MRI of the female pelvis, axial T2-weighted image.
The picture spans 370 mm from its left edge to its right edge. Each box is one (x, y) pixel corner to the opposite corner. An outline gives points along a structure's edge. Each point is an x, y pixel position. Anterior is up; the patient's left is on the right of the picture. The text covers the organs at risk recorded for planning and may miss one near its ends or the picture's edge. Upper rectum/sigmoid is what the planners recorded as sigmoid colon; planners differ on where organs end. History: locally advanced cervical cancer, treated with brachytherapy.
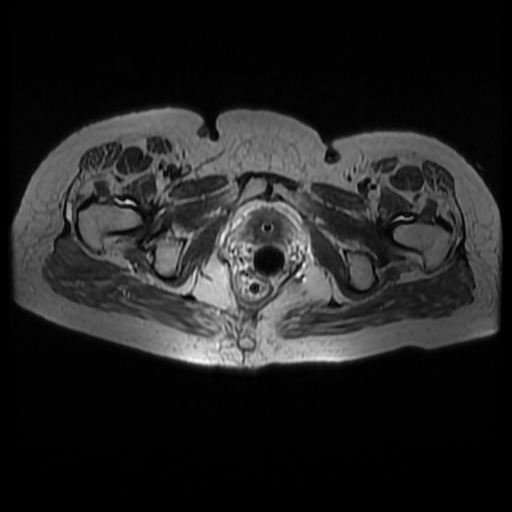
Level: about 2 cm below the center of the femoral heads. Organs at risk on this slice: the bladder and the rectum. The bladder measures 50 x 25 mm (width x depth).
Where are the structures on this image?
The bladder occupies box (229, 210) to (297, 243).
The rectum occupies box (237, 270) to (270, 301).